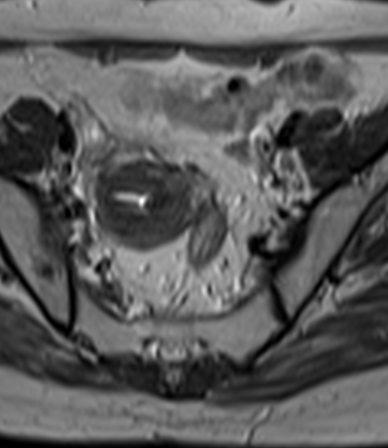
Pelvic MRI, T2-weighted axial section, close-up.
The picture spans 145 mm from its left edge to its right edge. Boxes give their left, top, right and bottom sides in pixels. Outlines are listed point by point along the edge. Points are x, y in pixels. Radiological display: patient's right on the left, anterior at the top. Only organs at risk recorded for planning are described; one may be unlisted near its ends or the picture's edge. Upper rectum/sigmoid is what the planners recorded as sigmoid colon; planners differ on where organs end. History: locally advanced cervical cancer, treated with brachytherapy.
The upper rectum/sigmoid colon is seen to the patient's left of the midline.
The upper rectum/sigmoid colon lies at box left=189, top=208, right=227, bottom=263.